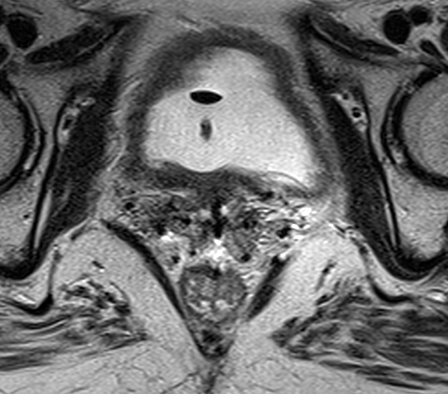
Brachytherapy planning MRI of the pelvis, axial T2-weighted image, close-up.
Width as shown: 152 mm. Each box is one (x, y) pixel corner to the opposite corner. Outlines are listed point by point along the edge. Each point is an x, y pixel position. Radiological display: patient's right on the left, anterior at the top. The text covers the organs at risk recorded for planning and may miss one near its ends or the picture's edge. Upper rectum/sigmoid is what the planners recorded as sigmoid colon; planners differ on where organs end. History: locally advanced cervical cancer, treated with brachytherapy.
This slice includes the bladder and the rectum. The rectum is 22 x 22 mm in width and depth here. The bladder and the rectum lie 28 mm apart at their closest.
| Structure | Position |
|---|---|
| bladder | outline 223,28 249,30 291,56 328,166 324,181 311,190 265,194 210,177 148,184 124,170 127,126 153,70 183,37 |
| rectum | outline 205,262 219,271 236,273 243,282 243,302 238,313 221,326 206,326 192,319 179,297 179,286 186,269 |